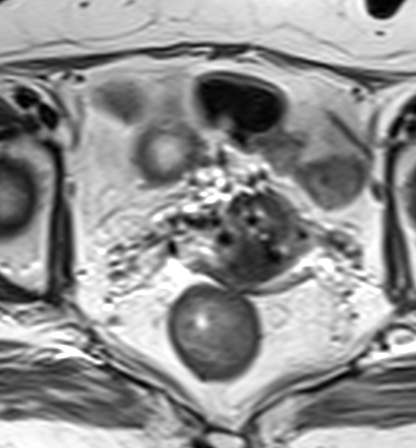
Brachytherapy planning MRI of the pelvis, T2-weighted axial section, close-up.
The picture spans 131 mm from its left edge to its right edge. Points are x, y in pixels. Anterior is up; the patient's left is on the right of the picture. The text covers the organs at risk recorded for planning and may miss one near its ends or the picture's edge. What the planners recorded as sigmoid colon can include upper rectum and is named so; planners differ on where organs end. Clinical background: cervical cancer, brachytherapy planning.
The rectum measures 29 x 32 mm (width x depth). A gap of 34 mm separates the bladder from the rectum on this image.
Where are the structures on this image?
The bladder is seen at (166, 150).
Rectum: (213, 330).